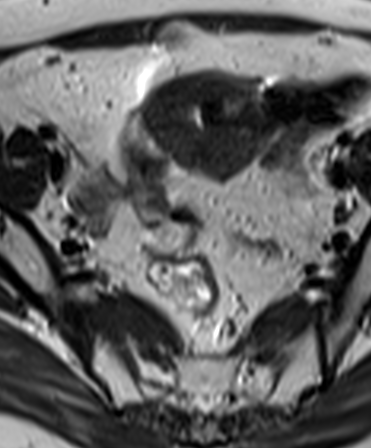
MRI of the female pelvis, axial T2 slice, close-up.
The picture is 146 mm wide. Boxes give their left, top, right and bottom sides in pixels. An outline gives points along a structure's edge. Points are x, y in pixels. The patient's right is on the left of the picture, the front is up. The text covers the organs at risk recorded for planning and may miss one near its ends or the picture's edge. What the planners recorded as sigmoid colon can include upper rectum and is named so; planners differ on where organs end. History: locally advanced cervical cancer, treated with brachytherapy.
Organs at risk on this image: the upper rectum/sigmoid.
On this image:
- Upper rectum/sigmoid: outline (132, 122) (147, 135) (151, 151) (167, 167) (170, 205) (198, 221) (198, 237) (182, 256) (205, 259) (217, 278) (214, 303) (202, 316) (176, 310) (147, 281) (141, 224) (122, 182) (125, 128)